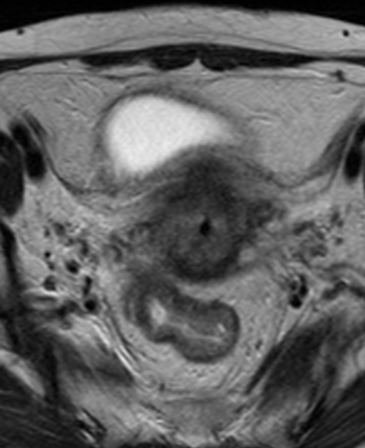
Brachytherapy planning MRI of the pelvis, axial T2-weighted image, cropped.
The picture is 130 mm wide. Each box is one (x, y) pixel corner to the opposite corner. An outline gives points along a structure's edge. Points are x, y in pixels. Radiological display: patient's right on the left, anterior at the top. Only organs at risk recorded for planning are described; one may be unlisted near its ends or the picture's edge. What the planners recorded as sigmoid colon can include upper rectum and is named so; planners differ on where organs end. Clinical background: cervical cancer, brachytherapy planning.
This slice includes the bladder and the upper rectum/sigmoid. The bladder is 53 x 35 mm in width and depth on this image. The upper rectum/sigmoid lies across the midline.
The bladder lies at outline 138,91 222,107 242,120 244,138 229,150 184,154 138,181 111,188 100,177 98,123 104,109.
Upper rectum/sigmoid: outline 141,276 224,303 238,319 231,344 215,360 193,360 179,346 154,342 127,305 127,290.